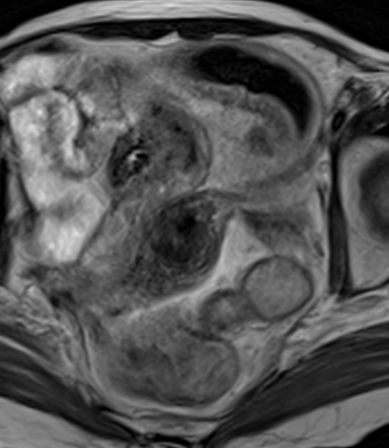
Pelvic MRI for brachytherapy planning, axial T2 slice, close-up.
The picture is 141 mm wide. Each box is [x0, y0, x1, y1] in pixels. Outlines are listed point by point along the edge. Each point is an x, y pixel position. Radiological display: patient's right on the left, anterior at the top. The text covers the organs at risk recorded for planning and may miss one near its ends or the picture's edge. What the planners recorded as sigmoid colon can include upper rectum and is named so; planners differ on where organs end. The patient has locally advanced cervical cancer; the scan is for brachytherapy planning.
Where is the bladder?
Outline 122,136 129,136 134,140 140,138 145,143 145,161 127,181 116,181 107,168 107,154 111,145.
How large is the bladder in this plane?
The bladder is 15 x 17 mm in width and depth on this image.
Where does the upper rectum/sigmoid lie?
The upper rectum/sigmoid is seen across the midline.
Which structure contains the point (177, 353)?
Upper rectum/sigmoid.
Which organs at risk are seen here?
This slice includes the bladder and the upper rectum/sigmoid.